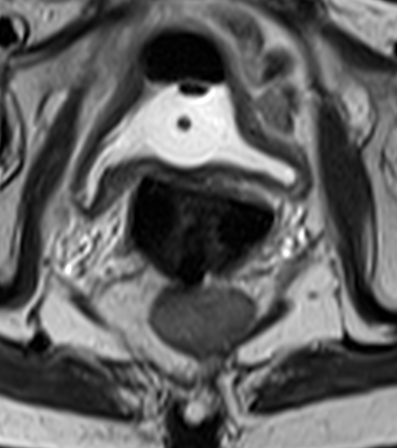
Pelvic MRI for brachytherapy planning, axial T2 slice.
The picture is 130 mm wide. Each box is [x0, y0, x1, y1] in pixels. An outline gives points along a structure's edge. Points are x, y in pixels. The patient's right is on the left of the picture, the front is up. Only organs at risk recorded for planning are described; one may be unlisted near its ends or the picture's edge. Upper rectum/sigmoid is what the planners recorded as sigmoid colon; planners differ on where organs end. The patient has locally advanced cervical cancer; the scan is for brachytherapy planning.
Organs at risk on this image: the bladder and the rectum.
Structures:
- Bladder: outline 158,28 205,35 225,48 242,125 262,145 302,165 302,189 229,162 172,165 142,155 108,172 92,209 78,205 75,165 138,45
- Rectum: outline 168,289 242,292 249,299 245,332 215,353 192,353 168,343 155,329 155,306